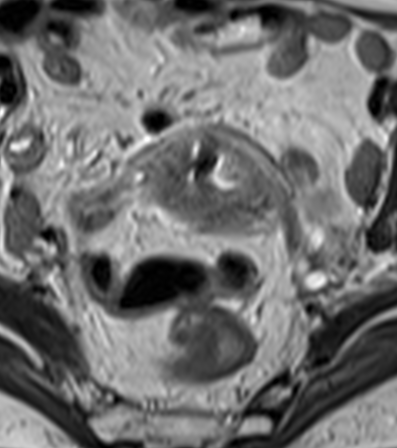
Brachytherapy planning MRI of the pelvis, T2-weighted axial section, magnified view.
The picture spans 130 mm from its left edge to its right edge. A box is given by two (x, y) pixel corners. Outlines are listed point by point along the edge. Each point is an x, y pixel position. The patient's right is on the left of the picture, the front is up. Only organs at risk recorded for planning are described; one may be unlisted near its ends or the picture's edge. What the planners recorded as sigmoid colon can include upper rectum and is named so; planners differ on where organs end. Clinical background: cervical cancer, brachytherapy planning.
The upper rectum/sigmoid colon is seen across the midline.
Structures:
- Upper rectum/sigmoid colon: outline (85, 255) (108, 255) (118, 286) (145, 259) (185, 259) (205, 269) (219, 255) (242, 255) (252, 269) (252, 292) (239, 319) (252, 329) (252, 349) (215, 373) (179, 373) (182, 346) (168, 336) (172, 316) (108, 312) (92, 299)